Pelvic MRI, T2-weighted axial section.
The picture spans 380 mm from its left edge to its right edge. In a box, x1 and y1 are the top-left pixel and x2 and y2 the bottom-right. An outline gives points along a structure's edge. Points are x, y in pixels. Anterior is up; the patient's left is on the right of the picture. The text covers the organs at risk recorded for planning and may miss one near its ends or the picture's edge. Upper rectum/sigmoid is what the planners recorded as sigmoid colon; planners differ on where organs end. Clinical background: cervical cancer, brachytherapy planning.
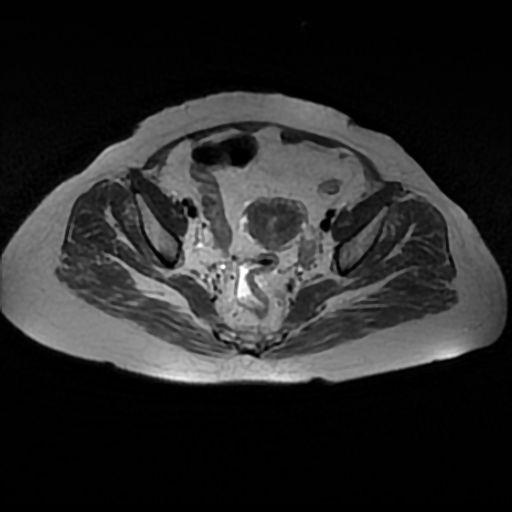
The slice passes about 4 cm cranial to the center of the femoral heads. This slice includes the upper rectum/sigmoid colon. The upper rectum/sigmoid colon is seen across the midline.
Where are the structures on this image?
The upper rectum/sigmoid colon is seen at outline 262,253 275,255 277,263 273,267 259,270 254,274 266,298 264,314 256,316 240,305 234,296 234,289 240,264 244,260 256,258.